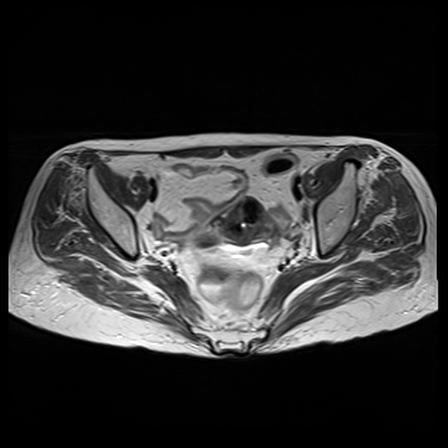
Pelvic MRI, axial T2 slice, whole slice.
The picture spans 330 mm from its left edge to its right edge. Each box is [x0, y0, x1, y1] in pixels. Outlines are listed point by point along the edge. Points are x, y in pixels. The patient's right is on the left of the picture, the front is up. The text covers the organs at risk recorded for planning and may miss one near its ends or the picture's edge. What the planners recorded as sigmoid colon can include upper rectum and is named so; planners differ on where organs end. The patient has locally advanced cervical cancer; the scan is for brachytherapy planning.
Level: about 4 cm above the center of the femoral heads. The upper rectum/sigmoid colon lies across the midline.
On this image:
- Upper rectum/sigmoid colon: outline 200,234 213,237 224,255 242,269 252,270 262,277 259,297 247,310 237,311 226,304 214,304 198,290 199,268 189,254 189,244